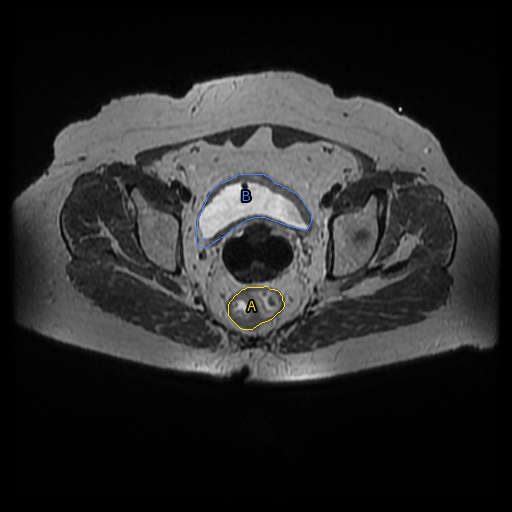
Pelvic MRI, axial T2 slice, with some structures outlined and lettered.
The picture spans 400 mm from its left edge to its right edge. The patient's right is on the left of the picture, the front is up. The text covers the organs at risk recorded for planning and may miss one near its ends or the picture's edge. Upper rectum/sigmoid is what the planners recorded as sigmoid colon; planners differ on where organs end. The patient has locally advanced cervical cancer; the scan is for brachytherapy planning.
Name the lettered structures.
A: rectum
B: bladder
Level: about 2 cm cranial to the center of the femoral heads.